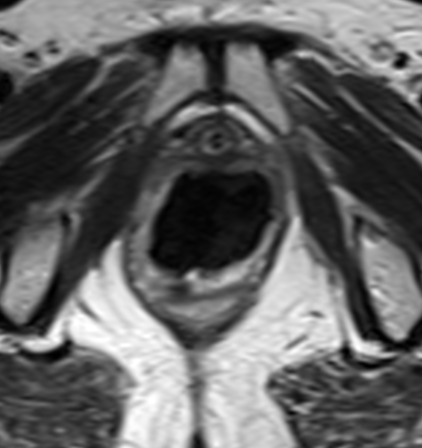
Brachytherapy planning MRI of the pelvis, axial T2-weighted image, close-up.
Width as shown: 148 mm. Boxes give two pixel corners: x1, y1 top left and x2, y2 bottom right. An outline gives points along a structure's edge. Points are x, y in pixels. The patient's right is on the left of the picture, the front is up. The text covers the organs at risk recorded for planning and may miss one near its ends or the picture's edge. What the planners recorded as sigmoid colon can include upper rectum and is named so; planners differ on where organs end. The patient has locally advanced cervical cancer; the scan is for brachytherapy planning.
The rectum is 31 x 14 mm in width and depth here.
The rectum occupies outline 230,286 242,289 245,298 227,318 213,324 189,324 186,321 177,321 163,312 160,307 163,298 168,295 177,295 195,304 198,298 204,295 218,295.